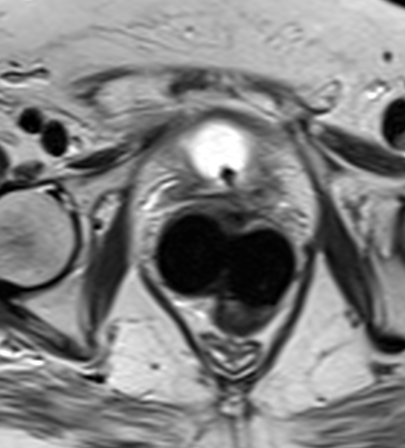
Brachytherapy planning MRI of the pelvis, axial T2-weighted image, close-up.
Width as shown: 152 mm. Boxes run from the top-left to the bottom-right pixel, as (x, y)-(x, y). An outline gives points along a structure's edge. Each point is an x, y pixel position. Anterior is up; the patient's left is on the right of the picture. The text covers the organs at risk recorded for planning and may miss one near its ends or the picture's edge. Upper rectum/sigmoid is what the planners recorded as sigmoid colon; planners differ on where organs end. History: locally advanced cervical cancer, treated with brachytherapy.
The urinary bladder is 42 x 33 mm in width and depth on this image.
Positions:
- Urinary bladder: outline (204, 117) (251, 120) (263, 126) (266, 161) (274, 175) (271, 187) (248, 196) (202, 196) (187, 202) (170, 199) (167, 190) (178, 175) (172, 143) (184, 126)
- Rectum: outline (207, 341) (213, 341) (231, 353) (239, 344) (251, 341) (257, 344) (260, 353) (251, 367) (236, 376) (225, 376) (202, 359) (199, 350)